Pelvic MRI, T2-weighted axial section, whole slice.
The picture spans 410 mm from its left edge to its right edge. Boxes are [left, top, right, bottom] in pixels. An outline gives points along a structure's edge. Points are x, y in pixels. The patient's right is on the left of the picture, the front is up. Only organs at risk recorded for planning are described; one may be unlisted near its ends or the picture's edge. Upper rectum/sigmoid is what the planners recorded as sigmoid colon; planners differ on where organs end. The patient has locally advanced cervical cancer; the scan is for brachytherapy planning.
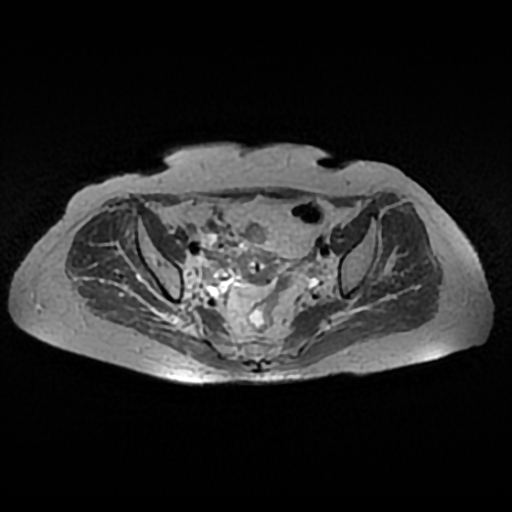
This image is taken about 4 cm above the center of the femoral heads. This slice includes the upper rectum/sigmoid. The upper rectum/sigmoid lies across the midline.
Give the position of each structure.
The upper rectum/sigmoid is seen at outline 313,252 317,255 315,261 285,290 273,309 273,321 270,327 263,332 257,332 248,327 248,315 254,303 265,296 277,284 279,275 286,268 306,258.